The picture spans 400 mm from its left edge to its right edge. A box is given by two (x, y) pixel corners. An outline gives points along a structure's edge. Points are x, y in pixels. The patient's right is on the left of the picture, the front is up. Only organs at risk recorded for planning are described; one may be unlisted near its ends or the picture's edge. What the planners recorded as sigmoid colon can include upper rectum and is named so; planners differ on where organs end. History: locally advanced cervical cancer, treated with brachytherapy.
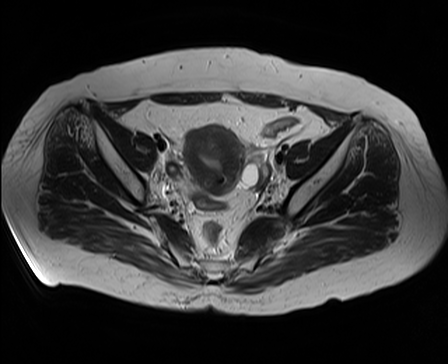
Brachytherapy planning MRI of the pelvis, axial T2 slice, whole slice.
This image is taken about 5.5 cm above the center of the femoral heads. This slice includes the upper rectum/sigmoid. This slice cuts the upper rectum/sigmoid in two places.
[{"name": "upper rectum/sigmoid (part 1)", "at": "outline (193, 193) (202, 195) (207, 199) (210, 199) (216, 202) (223, 202) (226, 205) (226, 207) (221, 212) (213, 212) (206, 209) (200, 209) (191, 198)"}, {"name": "upper rectum/sigmoid (part 2)", "at": "outline (206, 220) (213, 220) (220, 226) (220, 231) (213, 244) (210, 244) (203, 234) (203, 223)"}]